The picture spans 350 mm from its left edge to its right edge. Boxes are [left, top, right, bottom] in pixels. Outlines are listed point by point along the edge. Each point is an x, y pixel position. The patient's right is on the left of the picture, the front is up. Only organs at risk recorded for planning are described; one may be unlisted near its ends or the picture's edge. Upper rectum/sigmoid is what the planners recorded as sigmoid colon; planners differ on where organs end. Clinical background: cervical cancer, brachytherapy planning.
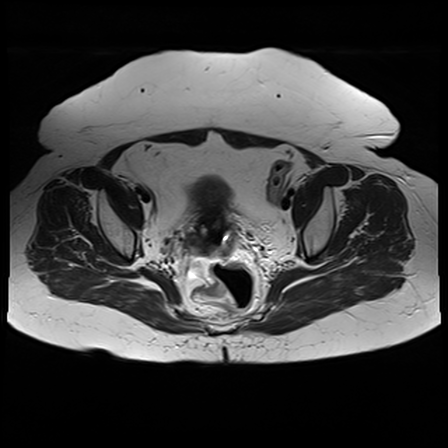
Brachytherapy planning MRI of the pelvis, T2-weighted axial section.
Level: about 4 cm cranial to the center of the femoral heads. The rectum is 51 x 39 mm in width and depth here.
The rectum lies at outline 213,262 242,263 252,270 255,293 248,308 234,311 192,301 193,287 207,276 209,266.